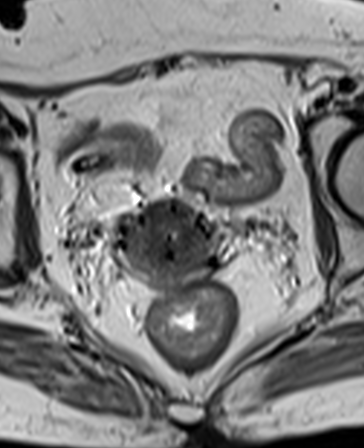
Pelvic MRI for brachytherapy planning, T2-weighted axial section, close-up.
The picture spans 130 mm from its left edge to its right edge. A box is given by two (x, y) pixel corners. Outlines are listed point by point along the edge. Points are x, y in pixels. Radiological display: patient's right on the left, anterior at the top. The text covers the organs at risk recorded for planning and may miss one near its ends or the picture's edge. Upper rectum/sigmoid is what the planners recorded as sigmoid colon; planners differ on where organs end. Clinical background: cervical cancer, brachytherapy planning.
The urinary bladder is 26 x 13 mm in width and depth on this image.
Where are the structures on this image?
The urinary bladder lies at outline (85, 143) (125, 143) (134, 151) (134, 163) (99, 177) (70, 177) (65, 163).
The rectum occupies outline (189, 282) (221, 282) (235, 296) (235, 334) (198, 374) (175, 371) (154, 351) (146, 328) (149, 311).